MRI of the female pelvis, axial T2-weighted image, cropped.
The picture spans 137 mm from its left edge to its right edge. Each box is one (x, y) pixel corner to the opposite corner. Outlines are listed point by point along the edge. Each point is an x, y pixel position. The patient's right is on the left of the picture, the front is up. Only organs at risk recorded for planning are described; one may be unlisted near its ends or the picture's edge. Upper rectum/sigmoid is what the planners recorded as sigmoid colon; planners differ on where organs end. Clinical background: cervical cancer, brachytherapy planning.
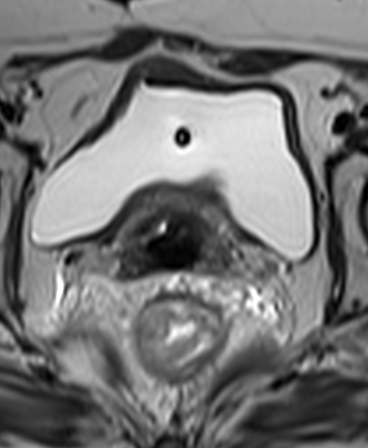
Organs at risk on this slice: the bladder and the rectum. The bladder and the rectum lie 30 mm apart at their closest.
Bladder: box (32, 53) to (320, 260).
The rectum is seen at box (134, 292) to (224, 379).